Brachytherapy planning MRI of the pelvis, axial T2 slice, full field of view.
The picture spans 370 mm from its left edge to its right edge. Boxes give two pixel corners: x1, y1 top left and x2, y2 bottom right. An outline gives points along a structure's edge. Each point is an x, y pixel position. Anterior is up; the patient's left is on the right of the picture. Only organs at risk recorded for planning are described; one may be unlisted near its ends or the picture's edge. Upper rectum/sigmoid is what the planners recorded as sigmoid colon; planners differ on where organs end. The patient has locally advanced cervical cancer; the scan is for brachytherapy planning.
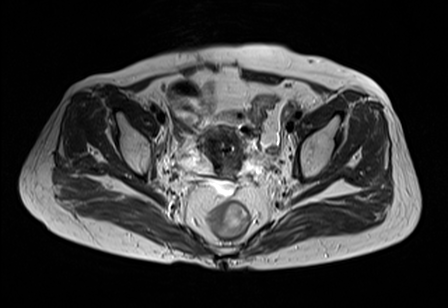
Level: about 3 cm cranial to the center of the femoral heads. Organs at risk on this image: the urinary bladder and the rectum.
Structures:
- Urinary bladder: outline 228,109 242,109 245,112 245,119 241,123 230,123 217,121 214,118 221,111
- Rectum: outline 228,200 240,202 249,210 251,214 251,223 248,230 240,238 235,240 224,240 219,237 205,223 205,214 210,209